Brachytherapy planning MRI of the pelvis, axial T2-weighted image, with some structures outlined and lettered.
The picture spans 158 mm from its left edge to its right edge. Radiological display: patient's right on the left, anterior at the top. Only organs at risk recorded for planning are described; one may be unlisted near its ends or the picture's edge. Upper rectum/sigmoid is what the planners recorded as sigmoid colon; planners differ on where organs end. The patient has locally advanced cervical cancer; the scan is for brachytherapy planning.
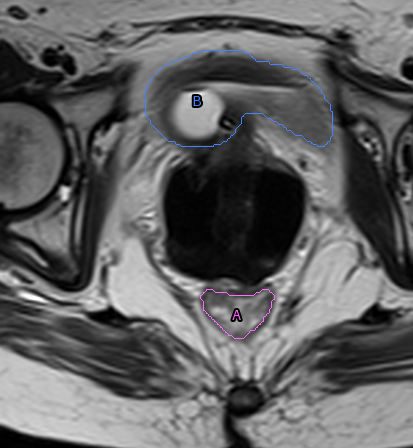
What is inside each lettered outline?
A: rectum
B: urinary bladder
A gap of 55 mm separates the urinary bladder from the rectum on this image.